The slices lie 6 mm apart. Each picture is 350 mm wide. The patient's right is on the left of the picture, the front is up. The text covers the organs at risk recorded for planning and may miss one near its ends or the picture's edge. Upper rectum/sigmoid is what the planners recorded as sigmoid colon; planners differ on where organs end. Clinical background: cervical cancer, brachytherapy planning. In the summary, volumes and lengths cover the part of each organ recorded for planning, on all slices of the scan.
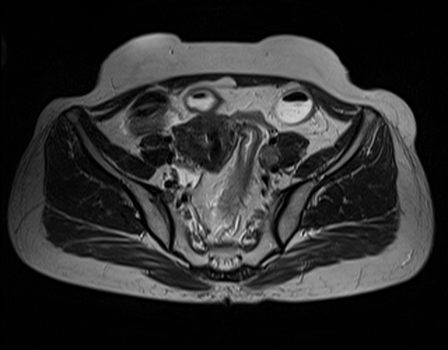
Pelvic MRI for brachytherapy planning: 16 axial T2 slices, superior to inferior.
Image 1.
Level: about 7 cm cranial to the center of the femoral heads. This slice includes the upper rectum/sigmoid. The upper rectum/sigmoid lies to the patient's left of the midline.
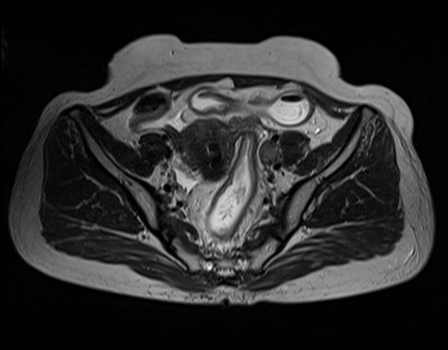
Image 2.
Level: about 6 cm cranial to the center of the femoral heads. Organs at risk on this image: the upper rectum/sigmoid. The upper rectum/sigmoid is seen across the midline.
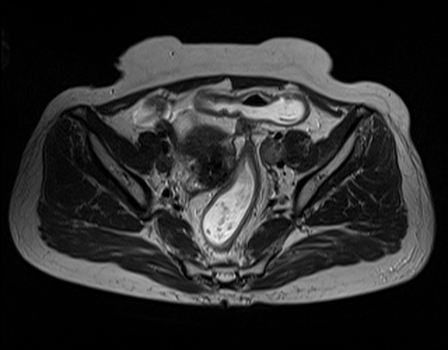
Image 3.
Level: about 5.5 cm above the center of the femoral heads. Organs at risk on this slice: the urinary bladder and the upper rectum/sigmoid. The upper rectum/sigmoid is seen across the midline.
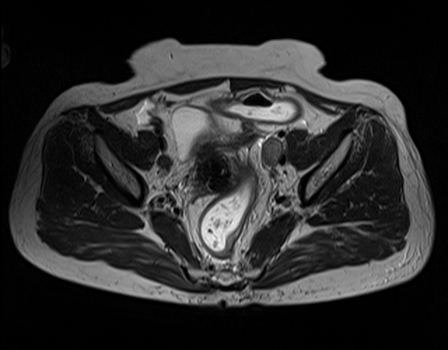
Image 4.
Level: about 5 cm cranial to the center of the femoral heads. Organs at risk on this slice: the urinary bladder and the upper rectum/sigmoid. The upper rectum/sigmoid is seen across the midline.
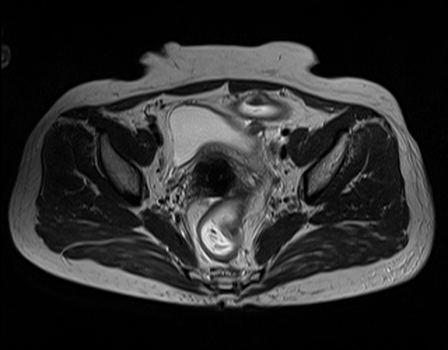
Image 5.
This image is taken about 4.5 cm above the center of the femoral heads. This slice includes the urinary bladder and the upper rectum/sigmoid. The upper rectum/sigmoid lies across the midline.
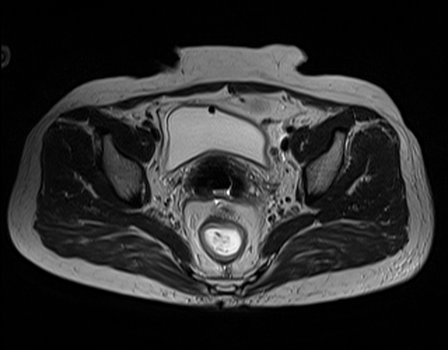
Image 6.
Level: about 4 cm above the center of the femoral heads. Organs at risk on this slice: the urinary bladder and the rectum. The rectum measures 3.9 x 3.6 cm (width x depth).
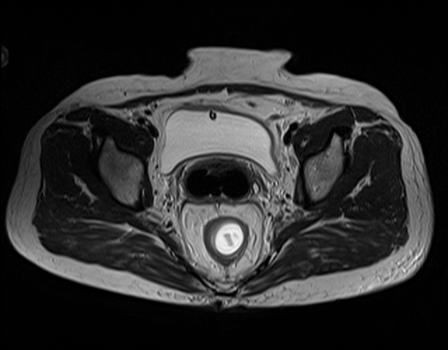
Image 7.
Level: about 3 cm above the center of the femoral heads. This slice includes the urinary bladder and the rectum. The rectum is 3.5 x 3.6 cm in width and depth here.
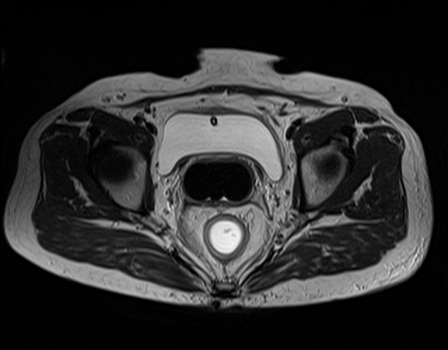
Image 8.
The slice passes about 2.5 cm above the center of the femoral heads. Organs at risk on this image: the urinary bladder, the rectum and both femoral heads. The urinary bladder measures 10.1 x 5.8 cm (width x depth). The rectum measures 3.4 x 3.5 cm (width x depth).
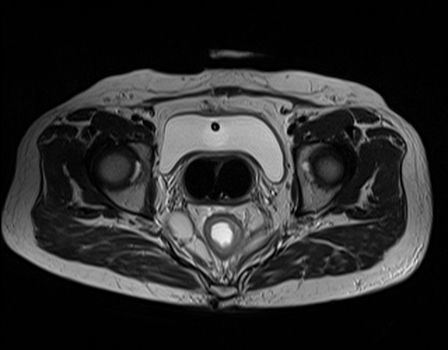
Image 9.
The slice passes about 2 cm above the center of the femoral heads. Organs at risk on this slice: the urinary bladder, the rectum and both femoral heads.
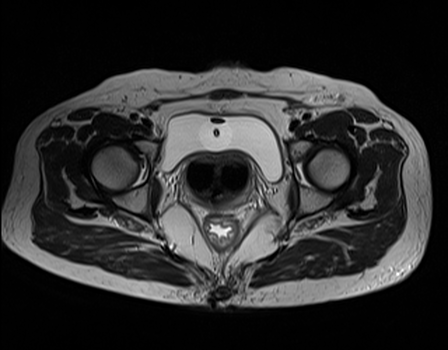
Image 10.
Level: about 1.5 cm above the center of the femoral heads. This slice includes the urinary bladder, the rectum and both femoral heads. The rectum is 3.1 x 2.6 cm in width and depth here.
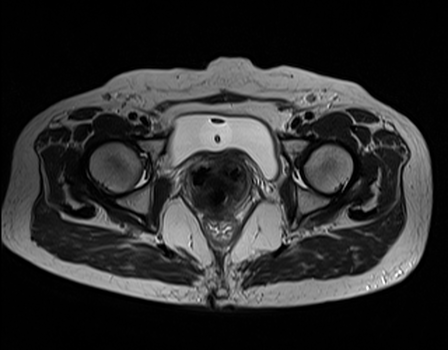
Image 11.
This image is taken about 1 cm cranial to the center of the femoral heads. Organs at risk on this slice: the urinary bladder, the rectum and both femoral heads.
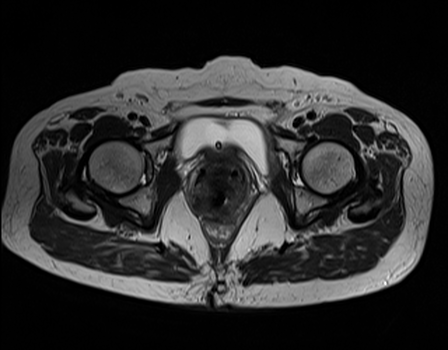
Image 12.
Level: near the widest part of the femoral heads. Organs at risk on this image: the urinary bladder, the rectum and both femoral heads.
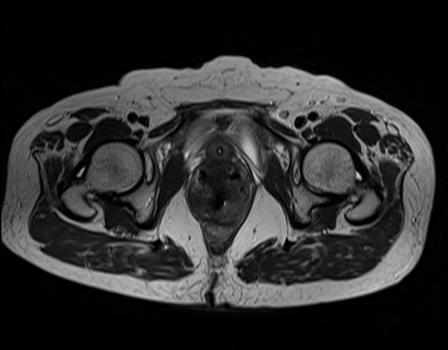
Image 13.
The slice passes near the widest part of the femoral heads. Organs at risk on this slice: the rectum and both femoral heads.
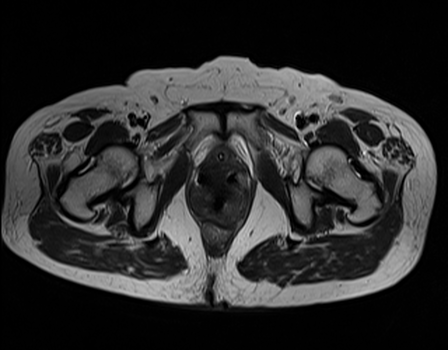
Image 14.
Level: about 1 cm below the center of the femoral heads. Organs at risk on this image: the rectum. The rectum is 2.4 x 2.1 cm in width and depth here.
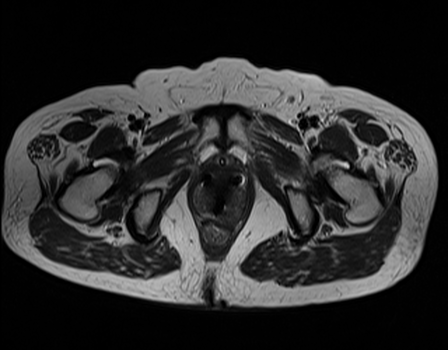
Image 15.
This image is taken about 1.5 cm caudal to the center of the femoral heads. Organs at risk on this slice: the rectum.
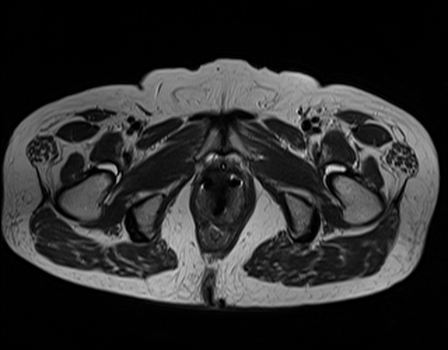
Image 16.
Level: about 2 cm caudal to the center of the femoral heads. Organs at risk on this slice: the rectum.
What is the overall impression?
- Urinary bladder, as recorded: about 149 mL, 6.0 cm tall.
- The recorded part of the rectum is 6.9 cm tall, about 43 mL.
- The recorded part of the upper rectum/sigmoid is 2.7 cm tall, about 44 mL.
- The rectum is deepest on image 6 (36 mm front to back).
- The femoral heads are widest near image 12.